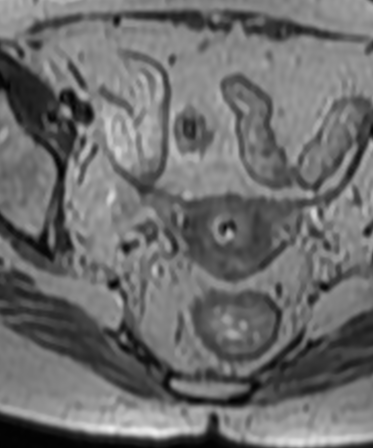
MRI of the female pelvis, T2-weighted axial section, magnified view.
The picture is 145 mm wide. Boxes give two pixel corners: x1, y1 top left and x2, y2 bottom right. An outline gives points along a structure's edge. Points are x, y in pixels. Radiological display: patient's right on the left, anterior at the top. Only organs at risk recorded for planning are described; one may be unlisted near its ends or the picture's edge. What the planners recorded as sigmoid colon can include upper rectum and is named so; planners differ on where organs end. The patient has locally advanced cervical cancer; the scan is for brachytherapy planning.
The rectum measures 34 x 26 mm (width x depth).
The urinary bladder occupies box x1=175 y1=109 x2=211 y2=153.
The rectum is seen at box x1=195 y1=292 x2=281 y2=357.